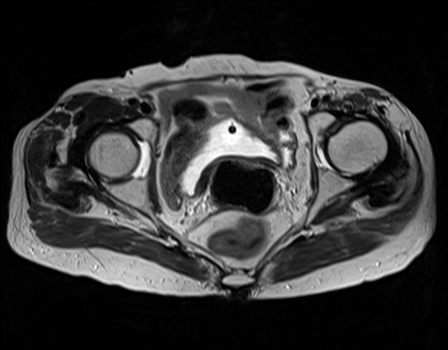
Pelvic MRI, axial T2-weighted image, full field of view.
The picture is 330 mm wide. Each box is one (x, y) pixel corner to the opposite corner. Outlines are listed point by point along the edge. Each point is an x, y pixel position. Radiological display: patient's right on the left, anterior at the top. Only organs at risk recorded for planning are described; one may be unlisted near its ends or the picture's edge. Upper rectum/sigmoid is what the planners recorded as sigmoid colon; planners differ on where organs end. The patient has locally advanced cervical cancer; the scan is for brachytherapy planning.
Level: near the widest part of the femoral heads. Organs at risk on this image: the urinary bladder, the rectum and both femoral heads. The urinary bladder is 7.8 x 7.0 cm in width and depth on this image. A gap of 31 mm separates the urinary bladder from the rectum on this image.
[{"name": "urinary bladder", "at": "outline 217,102 230,108 235,118 266,137 279,151 280,158 276,161 266,157 226,154 217,161 205,186 195,196 188,196 178,191 175,181 195,153 202,132 216,116 214,105"}, {"name": "rectum", "at": "box (209, 216) to (268, 255)"}, {"name": "right femoral head", "at": "box (90, 133) to (135, 177)"}, {"name": "left femoral head", "at": "box (326, 120) to (384, 171)"}]